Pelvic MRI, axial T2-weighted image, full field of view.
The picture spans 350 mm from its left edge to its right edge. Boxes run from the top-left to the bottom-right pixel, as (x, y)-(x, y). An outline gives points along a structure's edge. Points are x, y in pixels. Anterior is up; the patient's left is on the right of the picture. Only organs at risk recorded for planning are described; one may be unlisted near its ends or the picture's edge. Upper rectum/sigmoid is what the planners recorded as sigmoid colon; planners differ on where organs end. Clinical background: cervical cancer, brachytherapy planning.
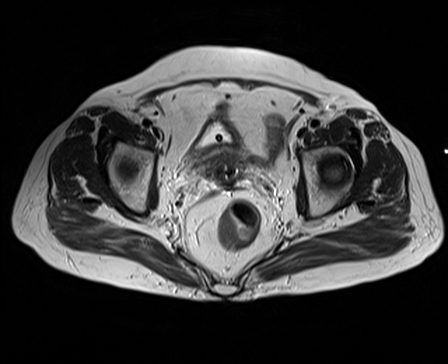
Level: about 2 cm above the center of the femoral heads. The urinary bladder is 48 x 50 mm in width and depth on this image.
The urinary bladder lies at outline (221, 101) (226, 101) (228, 104) (227, 116) (241, 137) (241, 144) (237, 149) (230, 149) (226, 146) (214, 147) (199, 158) (184, 164) (181, 161) (182, 156).
The rectum occupies box (217, 199)-(261, 251).